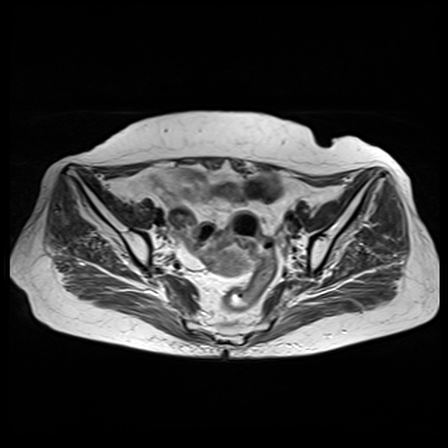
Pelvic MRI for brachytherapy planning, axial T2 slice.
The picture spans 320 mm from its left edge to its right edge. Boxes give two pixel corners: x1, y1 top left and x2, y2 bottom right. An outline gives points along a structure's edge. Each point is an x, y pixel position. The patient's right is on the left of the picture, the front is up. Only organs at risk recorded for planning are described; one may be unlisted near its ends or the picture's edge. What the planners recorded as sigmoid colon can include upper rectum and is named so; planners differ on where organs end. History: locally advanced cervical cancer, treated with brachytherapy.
Level: about 5 cm above the center of the femoral heads. Organs at risk on this slice: the upper rectum/sigmoid colon. The upper rectum/sigmoid colon lies to the patient's left of the midline.
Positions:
- Upper rectum/sigmoid colon: outline 240,209 251,209 256,214 265,235 273,241 275,270 251,305 244,310 233,310 226,304 226,297 233,290 245,290 255,270 262,263 262,261 255,256 249,248 231,241 227,237 230,216